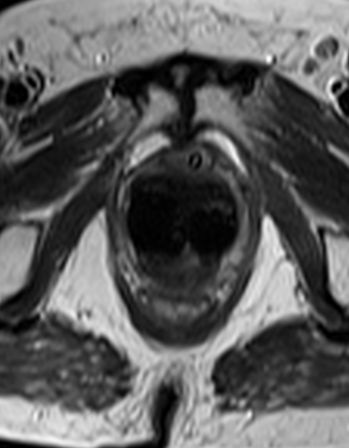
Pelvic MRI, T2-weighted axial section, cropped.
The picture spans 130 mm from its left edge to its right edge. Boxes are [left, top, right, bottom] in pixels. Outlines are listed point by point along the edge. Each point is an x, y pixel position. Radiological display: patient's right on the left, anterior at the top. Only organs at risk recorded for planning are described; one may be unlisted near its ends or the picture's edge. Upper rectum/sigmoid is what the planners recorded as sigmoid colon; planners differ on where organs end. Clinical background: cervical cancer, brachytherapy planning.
Organs at risk on this slice: the rectum. The rectum measures 29 x 17 mm (width x depth).
The rectum occupies outline 144,287 169,302 206,299 212,308 187,330 175,330 159,324 141,305 138,293.